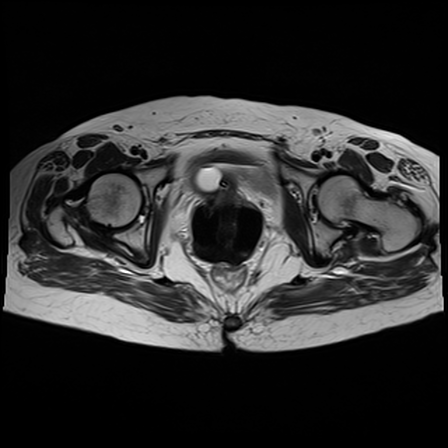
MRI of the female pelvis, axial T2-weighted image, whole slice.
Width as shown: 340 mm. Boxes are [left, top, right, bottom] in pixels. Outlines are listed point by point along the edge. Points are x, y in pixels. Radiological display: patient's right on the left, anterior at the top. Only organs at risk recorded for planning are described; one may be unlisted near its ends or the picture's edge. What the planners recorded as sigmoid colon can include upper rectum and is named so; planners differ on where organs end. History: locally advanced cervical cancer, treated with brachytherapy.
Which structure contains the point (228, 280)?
Rectum.
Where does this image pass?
Level: about 1.5 cm caudal to the center of the femoral heads.
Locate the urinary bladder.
Outline 210,147 231,147 238,153 263,160 275,174 275,192 269,195 241,178 233,178 227,188 216,195 193,192 182,179 182,167 192,154.
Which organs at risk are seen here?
Organs at risk on this slice: the urinary bladder and the rectum.
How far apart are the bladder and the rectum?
A gap of 55 mm separates the urinary bladder from the rectum on this image.